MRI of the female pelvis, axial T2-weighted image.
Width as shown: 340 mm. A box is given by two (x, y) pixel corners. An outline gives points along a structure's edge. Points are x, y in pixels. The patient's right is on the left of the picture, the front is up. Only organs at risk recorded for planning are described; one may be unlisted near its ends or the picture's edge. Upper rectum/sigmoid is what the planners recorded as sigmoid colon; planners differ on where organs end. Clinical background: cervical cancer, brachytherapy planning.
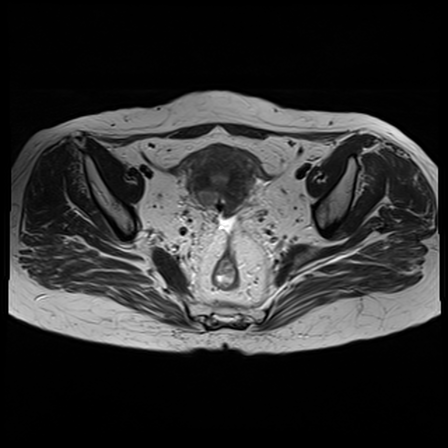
The slice passes about 3.5 cm above the center of the femoral heads. This slice includes the rectum. The rectum is 20 x 40 mm in width and depth here.
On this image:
- Rectum: outline (230, 235) (234, 238) (231, 255) (237, 269) (237, 280) (228, 287) (219, 287) (212, 282) (212, 266)